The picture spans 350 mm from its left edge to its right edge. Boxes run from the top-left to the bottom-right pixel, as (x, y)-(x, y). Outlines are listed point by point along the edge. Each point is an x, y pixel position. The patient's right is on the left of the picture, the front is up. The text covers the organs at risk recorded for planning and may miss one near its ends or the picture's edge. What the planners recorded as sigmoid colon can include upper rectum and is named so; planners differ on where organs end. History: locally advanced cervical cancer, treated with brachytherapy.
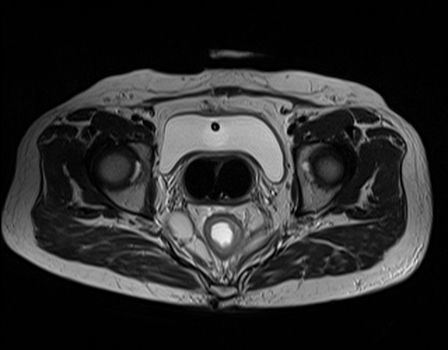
MRI of the female pelvis, axial T2-weighted image, full field of view.
Level: about 2 cm cranial to the center of the femoral heads. Organs at risk on this image: the bladder, the rectum and both femoral heads. The bladder measures 97 x 60 mm (width x depth). The rectum measures 30 x 35 mm (width x depth).
Positions:
- Bladder: outline (205, 105) (216, 114) (247, 114) (263, 118) (272, 126) (284, 151) (283, 177) (279, 181) (268, 178) (254, 156) (242, 150) (228, 149) (188, 153) (168, 174) (164, 174) (161, 157) (168, 119) (179, 112) (199, 112)
- Rectum: outline (212, 214) (234, 214) (241, 224) (240, 244) (226, 258) (217, 258) (206, 238) (205, 221)
- Right femoral head: outline (109, 151) (119, 151) (130, 160) (130, 170) (119, 184) (107, 181) (100, 174) (100, 160)
- Left femoral head: outline (324, 151) (339, 157) (345, 163) (345, 175) (342, 181) (329, 185) (322, 182) (315, 175) (315, 158)